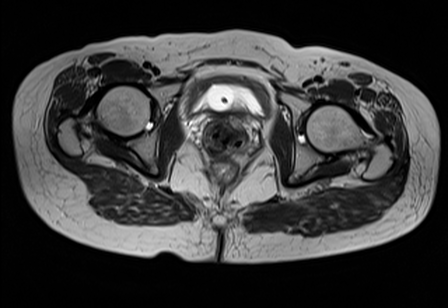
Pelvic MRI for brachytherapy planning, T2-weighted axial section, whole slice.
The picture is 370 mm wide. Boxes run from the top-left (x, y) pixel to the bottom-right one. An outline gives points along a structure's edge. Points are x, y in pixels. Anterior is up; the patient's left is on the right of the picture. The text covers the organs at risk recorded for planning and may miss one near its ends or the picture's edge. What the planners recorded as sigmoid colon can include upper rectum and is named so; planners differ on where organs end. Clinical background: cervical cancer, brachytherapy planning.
The slice passes about 0.5 cm caudal to the center of the femoral heads. Organs at risk on this slice: the bladder and the rectum. The rectum is 2.4 x 1.7 cm in width and depth here.
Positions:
- Bladder: outline 214,76 240,76 258,83 266,91 268,114 255,116 242,112 200,111 185,116 184,112 188,107 191,88 200,79
- Rectum: outline 212,163 228,163 230,164 235,164 238,167 238,170 234,178 231,181 221,182 217,178 216,174 210,167 210,164